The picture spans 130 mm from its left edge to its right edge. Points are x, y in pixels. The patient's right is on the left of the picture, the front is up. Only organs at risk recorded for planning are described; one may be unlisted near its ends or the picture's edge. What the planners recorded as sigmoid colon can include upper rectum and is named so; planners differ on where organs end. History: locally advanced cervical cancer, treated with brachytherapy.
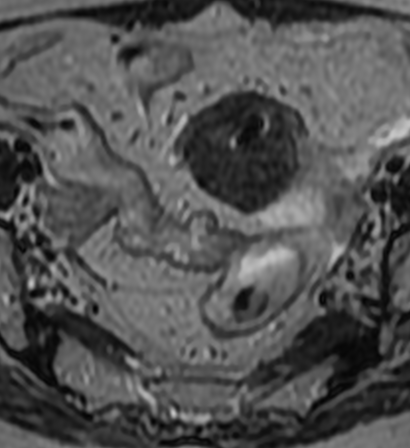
Pelvic MRI, T2-weighted axial section, cropped.
The upper rectum/sigmoid lies to the patient's left of the midline.
Upper rectum/sigmoid: (257, 281).